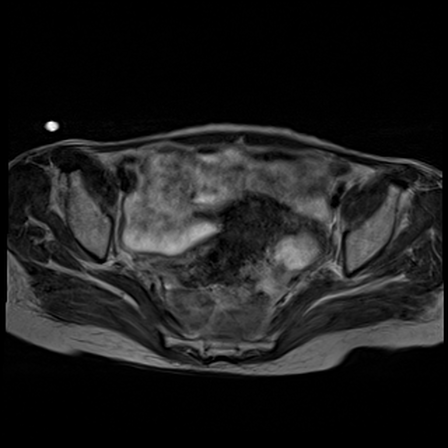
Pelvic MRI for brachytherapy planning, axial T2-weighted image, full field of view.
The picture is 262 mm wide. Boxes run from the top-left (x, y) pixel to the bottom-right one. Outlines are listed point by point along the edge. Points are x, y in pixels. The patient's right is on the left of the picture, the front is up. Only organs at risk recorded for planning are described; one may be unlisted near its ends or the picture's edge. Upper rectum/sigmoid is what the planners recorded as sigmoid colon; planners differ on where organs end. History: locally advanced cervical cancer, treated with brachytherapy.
This image is taken about 4 cm above the center of the femoral heads. Organs at risk on this image: the upper rectum/sigmoid colon. The upper rectum/sigmoid colon lies across the midline.
The upper rectum/sigmoid colon occupies outline 161,263 177,268 217,307 227,310 265,293 269,297 266,324 249,339 214,338 188,326 157,289 157,268.